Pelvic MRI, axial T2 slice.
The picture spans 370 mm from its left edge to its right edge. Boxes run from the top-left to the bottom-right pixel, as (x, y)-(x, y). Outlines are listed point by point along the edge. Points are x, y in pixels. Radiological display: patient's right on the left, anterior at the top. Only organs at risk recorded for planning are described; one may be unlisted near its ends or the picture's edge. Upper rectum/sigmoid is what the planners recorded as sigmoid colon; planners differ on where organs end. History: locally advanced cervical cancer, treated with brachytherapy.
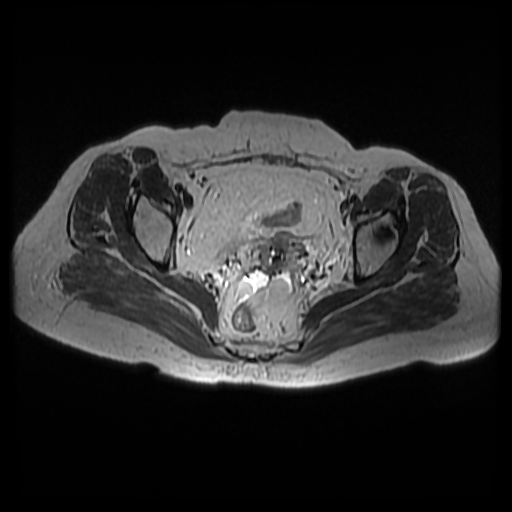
Level: about 2.5 cm above the center of the femoral heads. Organs at risk on this slice: the urinary bladder and the rectum. The urinary bladder is 3.0 x 1.8 cm in width and depth on this image. The rectum is 1.8 x 2.2 cm in width and depth here.
The urinary bladder is seen at box (262, 202)-(302, 226).
The rectum lies at box (230, 303)-(254, 332).